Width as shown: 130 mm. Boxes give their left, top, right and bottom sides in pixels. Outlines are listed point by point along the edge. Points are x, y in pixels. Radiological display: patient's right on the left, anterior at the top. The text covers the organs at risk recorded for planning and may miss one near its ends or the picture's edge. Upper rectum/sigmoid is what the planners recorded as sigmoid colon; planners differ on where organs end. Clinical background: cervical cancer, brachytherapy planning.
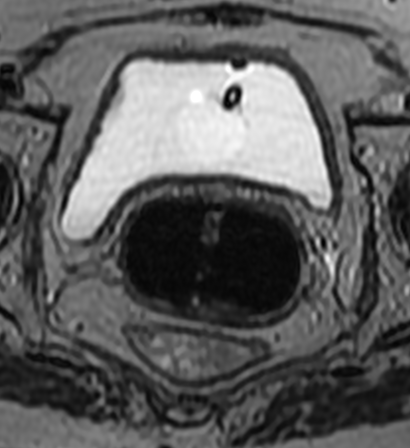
Pelvic MRI, axial T2 slice, cropped.
The urinary bladder is 88 x 64 mm in width and depth on this image. A gap of 29 mm separates the urinary bladder from the rectum on this image.
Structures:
- Urinary bladder: outline (224, 42) (283, 50) (312, 87) (328, 123) (334, 206) (318, 212) (301, 194) (265, 182) (170, 178) (141, 188) (87, 239) (70, 239) (60, 227) (60, 202) (119, 64) (141, 50)
- Rectum: outline (133, 320) (168, 322) (208, 332) (259, 338) (265, 342) (267, 352) (261, 360) (216, 379) (180, 385) (149, 366) (127, 342) (125, 328)